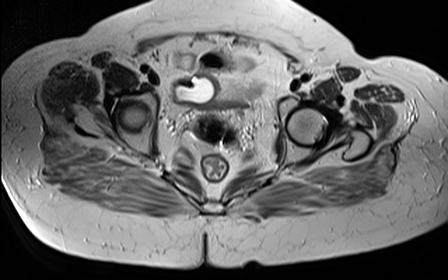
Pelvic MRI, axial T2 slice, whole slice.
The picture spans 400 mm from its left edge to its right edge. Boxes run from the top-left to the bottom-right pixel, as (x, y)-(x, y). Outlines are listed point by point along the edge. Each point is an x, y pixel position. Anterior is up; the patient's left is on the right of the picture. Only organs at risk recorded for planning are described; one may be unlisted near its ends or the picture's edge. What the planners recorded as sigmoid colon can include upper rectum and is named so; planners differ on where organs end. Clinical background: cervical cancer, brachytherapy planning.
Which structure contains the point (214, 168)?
Rectum.
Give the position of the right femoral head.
Outline (133, 104) (137, 104) (144, 109) (144, 119) (139, 126) (129, 128) (122, 121) (122, 112) (126, 107).
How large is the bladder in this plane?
The urinary bladder measures 70 x 49 mm (width x depth).
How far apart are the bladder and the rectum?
The urinary bladder and the rectum lie 46 mm apart at their closest.
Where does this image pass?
This image is taken about 0.5 cm above the center of the femoral heads.
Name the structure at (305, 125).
Left femoral head.